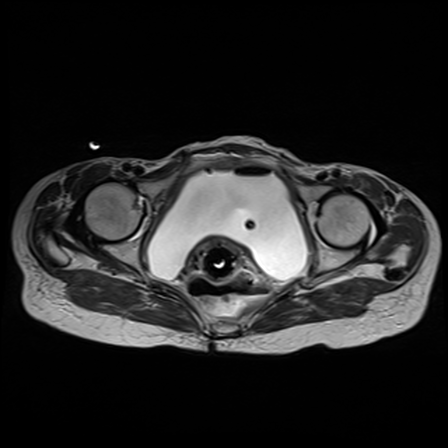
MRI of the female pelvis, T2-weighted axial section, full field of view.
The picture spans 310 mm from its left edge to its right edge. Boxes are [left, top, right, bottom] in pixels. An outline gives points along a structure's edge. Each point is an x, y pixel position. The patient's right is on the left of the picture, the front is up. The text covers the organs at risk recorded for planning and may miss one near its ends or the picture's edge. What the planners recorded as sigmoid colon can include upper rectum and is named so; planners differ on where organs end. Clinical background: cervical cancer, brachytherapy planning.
The slice passes near the center of the femoral heads. Organs at risk on this slice: the bladder, the rectum and both femoral heads. The bladder measures 114 x 79 mm (width x depth). The rectum measures 58 x 34 mm (width x depth). The bladder and the rectum lie 4 mm apart at their closest. On this section the femoral heads are 44 mm (right) and 38 mm (left) across.
On this image:
- Bladder: box [146, 165, 310, 279]
- Rectum: box [188, 270, 271, 318]
- Right femoral head: box [83, 182, 142, 241]
- Left femoral head: box [316, 195, 369, 245]